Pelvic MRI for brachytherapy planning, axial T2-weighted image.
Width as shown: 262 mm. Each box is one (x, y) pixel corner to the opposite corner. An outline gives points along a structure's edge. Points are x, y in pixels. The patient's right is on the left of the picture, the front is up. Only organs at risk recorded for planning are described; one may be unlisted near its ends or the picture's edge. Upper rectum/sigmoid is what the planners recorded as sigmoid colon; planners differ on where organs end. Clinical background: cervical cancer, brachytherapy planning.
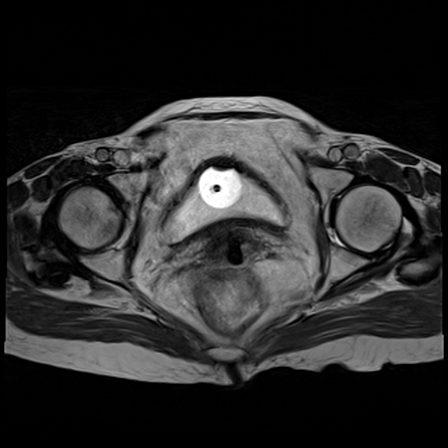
This image is taken near the center of the femoral heads. Organs at risk on this image: the urinary bladder, the rectum and both femoral heads.
The urinary bladder lies at box (160, 154) to (290, 244).
The rectum is seen at box (192, 270) to (264, 331).
The right femoral head is seen at box (59, 186) to (119, 248).
The left femoral head lies at box (339, 186) to (398, 248).